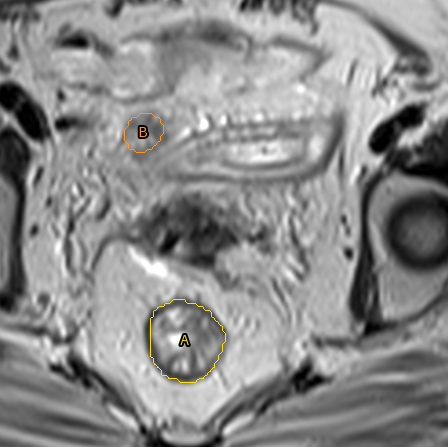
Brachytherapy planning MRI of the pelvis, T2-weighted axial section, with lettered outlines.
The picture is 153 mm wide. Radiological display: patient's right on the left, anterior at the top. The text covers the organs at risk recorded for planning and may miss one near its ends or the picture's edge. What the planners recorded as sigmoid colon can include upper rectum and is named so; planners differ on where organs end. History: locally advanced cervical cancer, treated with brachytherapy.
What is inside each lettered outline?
A: rectum
B: urinary bladder